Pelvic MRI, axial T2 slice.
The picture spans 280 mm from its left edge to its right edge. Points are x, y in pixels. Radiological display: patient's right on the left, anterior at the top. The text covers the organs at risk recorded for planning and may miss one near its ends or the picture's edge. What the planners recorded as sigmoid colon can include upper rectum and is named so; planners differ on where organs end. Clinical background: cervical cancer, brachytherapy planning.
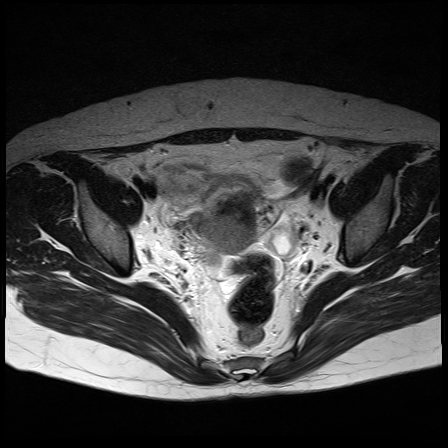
This image is taken about 4 cm above the center of the femoral heads. Organs at risk on this image: the rectum. The rectum is 3.1 x 5.5 cm in width and depth here.
Structures:
- Rectum: (253, 307)